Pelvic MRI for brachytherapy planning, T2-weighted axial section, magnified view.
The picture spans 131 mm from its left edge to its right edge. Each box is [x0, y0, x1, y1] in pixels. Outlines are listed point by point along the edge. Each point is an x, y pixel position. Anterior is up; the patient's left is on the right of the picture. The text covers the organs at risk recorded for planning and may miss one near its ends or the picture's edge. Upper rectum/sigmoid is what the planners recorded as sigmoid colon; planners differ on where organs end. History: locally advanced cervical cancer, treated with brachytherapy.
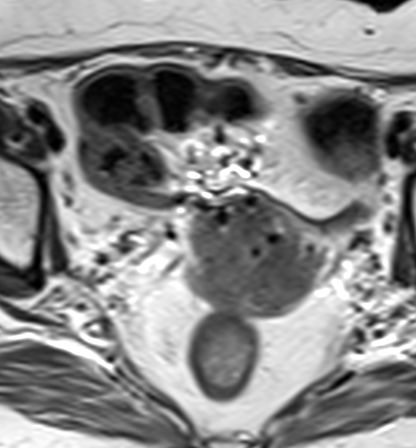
The rectum measures 21 x 27 mm (width x depth).
Rectum: outline 216,314 226,314 254,337 248,381 229,397 213,397 191,371 191,340.